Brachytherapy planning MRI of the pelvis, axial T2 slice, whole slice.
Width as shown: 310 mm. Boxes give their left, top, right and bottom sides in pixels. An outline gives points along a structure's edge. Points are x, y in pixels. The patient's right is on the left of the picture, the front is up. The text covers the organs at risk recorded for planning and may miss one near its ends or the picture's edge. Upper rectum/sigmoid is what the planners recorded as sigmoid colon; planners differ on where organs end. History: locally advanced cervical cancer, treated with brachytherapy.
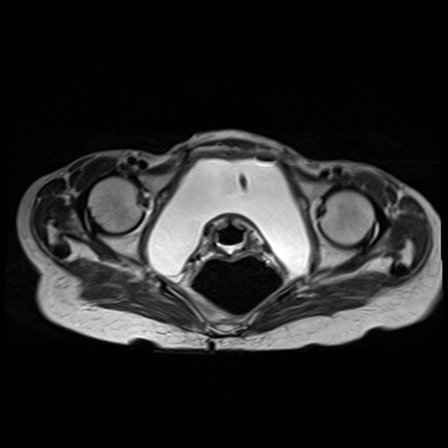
This image is taken near the center of the femoral heads. The bladder measures 11.8 x 8.6 cm (width x depth). The rectum measures 6.4 x 4.3 cm (width x depth).
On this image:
- Bladder: outline (200, 154) (226, 158) (268, 157) (286, 164) (310, 214) (310, 255) (303, 272) (290, 273) (283, 269) (265, 237) (237, 213) (221, 214) (200, 230) (198, 242) (178, 276) (161, 276) (146, 266) (140, 258) (142, 234) (177, 186) (184, 171)
- Rectum: outline (248, 255) (263, 256) (282, 273) (282, 282) (275, 293) (256, 310) (245, 315) (230, 314) (192, 289) (191, 282) (206, 259) (234, 261)
- Right femoral head: outline (112, 177) (125, 177) (135, 182) (143, 205) (139, 220) (121, 234) (102, 231) (90, 212) (93, 188) (100, 181)
- Left femoral head: outline (338, 191) (360, 193) (368, 198) (373, 205) (373, 220) (370, 228) (357, 244) (340, 244) (332, 241) (324, 235) (319, 226) (326, 200)